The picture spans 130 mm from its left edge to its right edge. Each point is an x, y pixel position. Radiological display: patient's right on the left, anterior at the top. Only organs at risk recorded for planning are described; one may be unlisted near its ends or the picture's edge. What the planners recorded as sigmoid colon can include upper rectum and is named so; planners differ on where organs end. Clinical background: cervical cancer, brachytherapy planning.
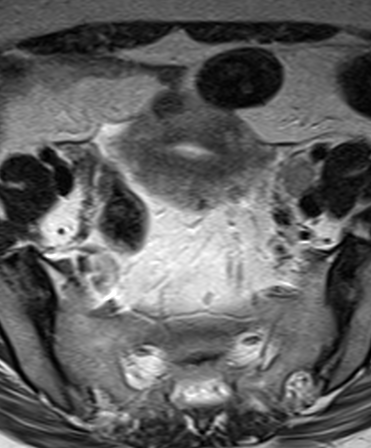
Pelvic MRI, axial T2-weighted image.
The upper rectum/sigmoid lies to the patient's right of the midline.
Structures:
- Upper rectum/sigmoid: (124, 222)